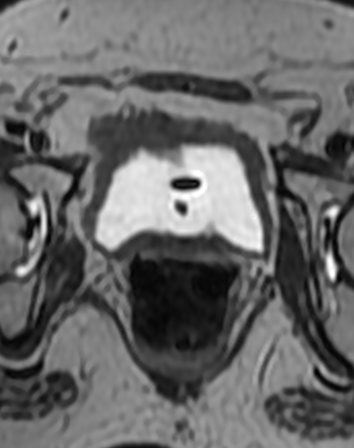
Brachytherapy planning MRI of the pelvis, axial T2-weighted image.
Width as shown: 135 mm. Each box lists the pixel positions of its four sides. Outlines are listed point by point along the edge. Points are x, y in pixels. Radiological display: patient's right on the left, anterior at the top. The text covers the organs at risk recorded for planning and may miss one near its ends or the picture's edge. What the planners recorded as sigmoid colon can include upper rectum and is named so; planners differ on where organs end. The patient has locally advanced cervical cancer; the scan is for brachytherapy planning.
The urinary bladder measures 7.1 x 5.5 cm (width x depth).
The urinary bladder occupies box left=82, top=109, right=268, bottom=253.